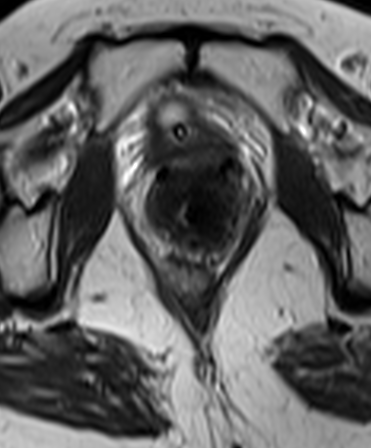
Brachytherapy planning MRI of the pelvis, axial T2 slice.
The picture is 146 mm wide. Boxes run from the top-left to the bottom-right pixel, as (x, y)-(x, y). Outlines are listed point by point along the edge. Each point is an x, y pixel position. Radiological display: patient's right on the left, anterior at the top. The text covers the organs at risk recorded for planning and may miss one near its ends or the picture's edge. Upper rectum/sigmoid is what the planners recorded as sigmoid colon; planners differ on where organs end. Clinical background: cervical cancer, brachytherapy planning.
The rectum measures 22 x 19 mm (width x depth).
The rectum is seen at outline (167, 256) (208, 265) (214, 272) (214, 281) (198, 300) (182, 297) (163, 281) (160, 262).